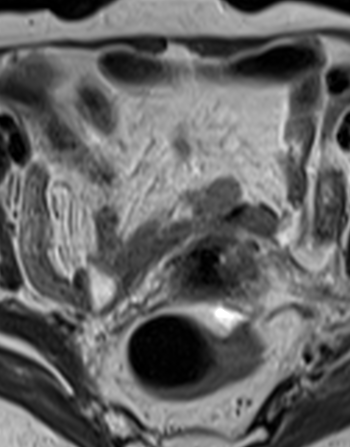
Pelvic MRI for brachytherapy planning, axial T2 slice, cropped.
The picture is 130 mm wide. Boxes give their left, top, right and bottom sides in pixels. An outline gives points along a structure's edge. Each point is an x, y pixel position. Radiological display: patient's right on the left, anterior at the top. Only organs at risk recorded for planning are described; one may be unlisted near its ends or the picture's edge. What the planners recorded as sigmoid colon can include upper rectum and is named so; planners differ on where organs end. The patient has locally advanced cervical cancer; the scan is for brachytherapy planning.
The urinary bladder measures 7 x 9 mm (width x depth).
The urinary bladder is seen at box left=173, top=131, right=191, bottom=155.
The rectum occupies outline (179, 302) (224, 302) (238, 307) (260, 343) (260, 360) (243, 377) (221, 382) (201, 396) (185, 402) (146, 399) (123, 382) (118, 371) (118, 349) (137, 324).